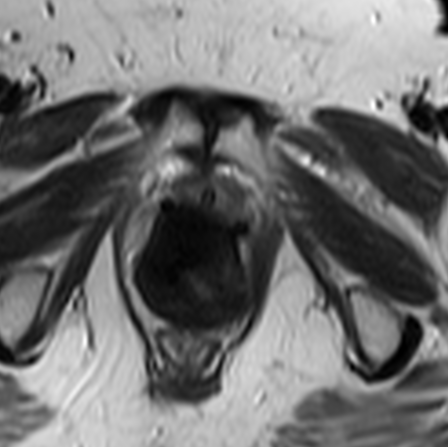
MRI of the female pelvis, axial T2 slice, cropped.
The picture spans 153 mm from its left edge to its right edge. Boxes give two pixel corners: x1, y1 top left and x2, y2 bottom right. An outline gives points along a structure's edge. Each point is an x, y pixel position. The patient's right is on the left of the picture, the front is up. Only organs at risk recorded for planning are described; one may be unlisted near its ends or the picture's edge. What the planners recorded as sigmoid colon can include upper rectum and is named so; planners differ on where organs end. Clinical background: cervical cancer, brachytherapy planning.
The rectum measures 18 x 12 mm (width x depth).
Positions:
- Rectum: box x1=161 y1=332 x2=211 y2=367